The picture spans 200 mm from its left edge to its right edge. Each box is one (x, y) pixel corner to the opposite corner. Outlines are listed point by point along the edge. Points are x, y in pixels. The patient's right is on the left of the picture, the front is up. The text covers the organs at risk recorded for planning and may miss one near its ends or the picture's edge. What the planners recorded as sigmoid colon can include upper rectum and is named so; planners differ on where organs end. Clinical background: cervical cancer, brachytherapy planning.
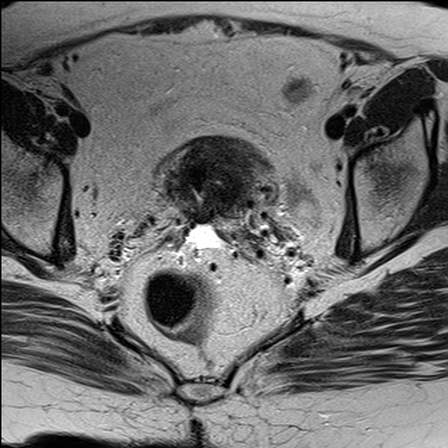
MRI of the female pelvis, T2-weighted axial section, whole slice.
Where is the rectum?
Outline 163,268 181,268 200,275 213,290 213,314 202,339 195,345 171,340 147,319 146,283 153,272.
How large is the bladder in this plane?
The urinary bladder is 1.5 x 2.1 cm in width and depth on this image.
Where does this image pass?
This image is taken about 2 cm above the center of the femoral heads.
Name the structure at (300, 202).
Urinary bladder.
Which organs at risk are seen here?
Organs at risk on this image: the urinary bladder and the rectum.